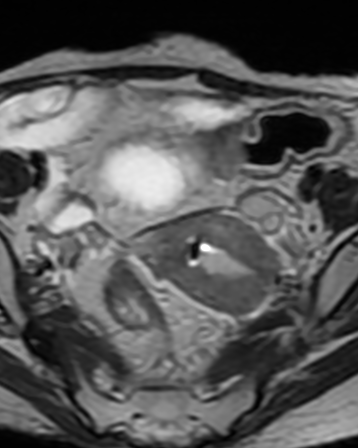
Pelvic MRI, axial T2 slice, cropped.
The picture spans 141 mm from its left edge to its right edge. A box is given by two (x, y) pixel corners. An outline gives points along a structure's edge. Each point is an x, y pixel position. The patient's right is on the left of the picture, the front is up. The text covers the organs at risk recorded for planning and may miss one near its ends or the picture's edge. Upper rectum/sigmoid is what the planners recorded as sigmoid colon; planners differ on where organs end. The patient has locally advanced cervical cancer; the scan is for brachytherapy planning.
The bladder measures 35 x 34 mm (width x depth). The upper rectum/sigmoid colon lies to the patient's right of the midline.
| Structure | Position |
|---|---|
| bladder | box (96, 131)-(184, 216) |
| upper rectum/sigmoid colon | box (102, 260)-(161, 330) |